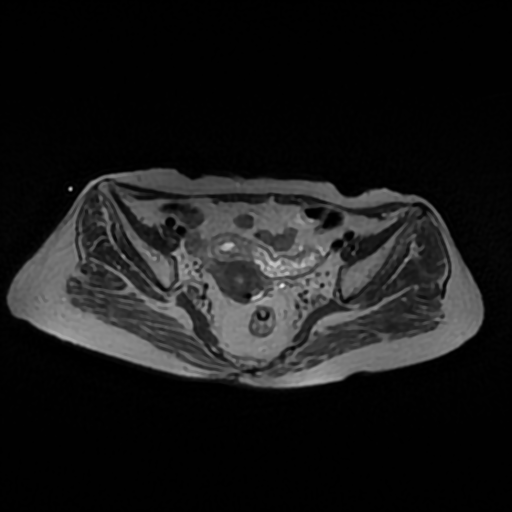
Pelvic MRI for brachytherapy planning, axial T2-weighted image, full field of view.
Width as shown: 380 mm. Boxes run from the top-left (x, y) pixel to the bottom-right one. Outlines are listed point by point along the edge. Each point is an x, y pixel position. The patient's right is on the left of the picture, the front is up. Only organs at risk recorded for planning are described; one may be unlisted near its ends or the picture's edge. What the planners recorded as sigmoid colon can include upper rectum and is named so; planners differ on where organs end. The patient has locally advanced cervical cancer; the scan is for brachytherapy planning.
Level: about 4 cm cranial to the center of the femoral heads. The rectum measures 19 x 22 mm (width x depth).
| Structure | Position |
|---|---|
| rectum | box (250, 307) to (274, 335) |